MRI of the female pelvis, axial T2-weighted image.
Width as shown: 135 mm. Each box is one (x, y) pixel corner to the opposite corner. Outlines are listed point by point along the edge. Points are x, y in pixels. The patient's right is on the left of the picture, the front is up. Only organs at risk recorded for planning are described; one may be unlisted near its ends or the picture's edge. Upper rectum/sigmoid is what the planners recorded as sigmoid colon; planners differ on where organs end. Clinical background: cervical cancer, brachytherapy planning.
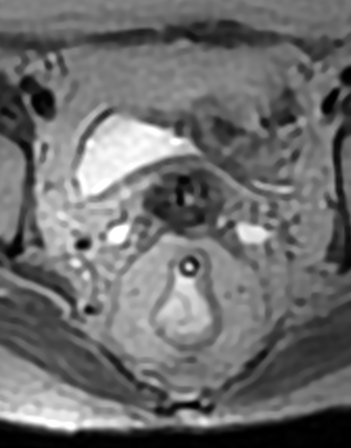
Organs at risk on this slice: the urinary bladder and the rectum. The urinary bladder is 90 x 42 mm in width and depth on this image.
The urinary bladder occupies box (71, 92) to (304, 202).
The rectum occupies box (150, 248) to (220, 350).